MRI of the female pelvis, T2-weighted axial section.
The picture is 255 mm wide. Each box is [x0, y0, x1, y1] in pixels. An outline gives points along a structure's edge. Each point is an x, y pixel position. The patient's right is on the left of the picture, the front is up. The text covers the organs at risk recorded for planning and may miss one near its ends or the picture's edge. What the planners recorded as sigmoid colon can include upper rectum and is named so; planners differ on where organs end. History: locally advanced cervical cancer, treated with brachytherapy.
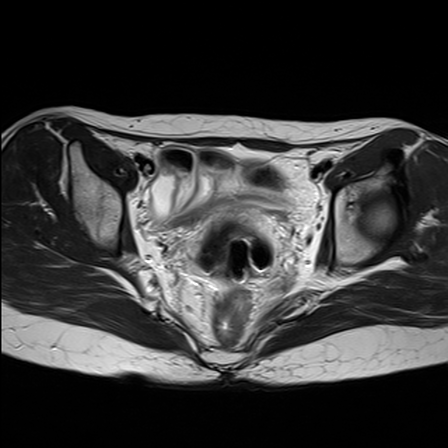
Level: about 2 cm cranial to the center of the femoral heads. The rectum is 21 x 33 mm in width and depth here.
Positions:
- Rectum: outline 241,290 251,293 249,319 241,339 233,346 224,346 216,336 216,312 228,294
- Left femoral head: outline 377,205 388,205 395,209 394,226 387,234 373,234 364,226 364,213